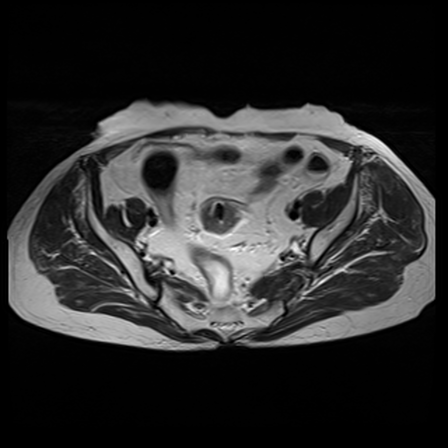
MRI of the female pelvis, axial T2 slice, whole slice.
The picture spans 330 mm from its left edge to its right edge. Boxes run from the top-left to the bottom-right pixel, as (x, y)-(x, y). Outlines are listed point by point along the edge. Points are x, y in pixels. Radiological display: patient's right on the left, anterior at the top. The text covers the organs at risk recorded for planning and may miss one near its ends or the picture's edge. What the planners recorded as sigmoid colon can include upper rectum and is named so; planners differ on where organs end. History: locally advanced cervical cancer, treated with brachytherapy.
Level: about 5.5 cm cranial to the center of the femoral heads.
Positions:
- Upper rectum/sigmoid: outline (189, 245) (217, 254) (231, 265) (233, 287) (228, 298) (214, 298) (210, 294) (203, 272) (188, 249)